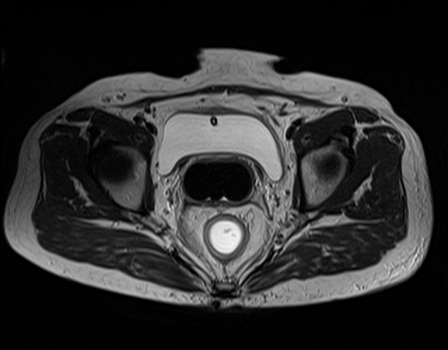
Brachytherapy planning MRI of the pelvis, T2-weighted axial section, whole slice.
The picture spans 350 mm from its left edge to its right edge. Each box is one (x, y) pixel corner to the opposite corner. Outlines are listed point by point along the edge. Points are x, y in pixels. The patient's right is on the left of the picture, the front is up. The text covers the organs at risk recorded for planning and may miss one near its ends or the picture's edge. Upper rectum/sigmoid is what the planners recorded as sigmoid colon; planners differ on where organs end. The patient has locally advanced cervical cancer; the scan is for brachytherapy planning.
Level: about 2.5 cm cranial to the center of the femoral heads. Organs at risk on this slice: the urinary bladder, the rectum and both femoral heads.
The urinary bladder is seen at outline 198,107 237,109 266,123 279,142 284,161 282,175 277,179 270,178 249,154 189,156 168,174 160,174 157,163 165,121 178,111 189,111.
The rectum occupies outline 221,214 237,216 242,221 247,231 247,238 242,247 231,258 213,256 207,249 205,238 205,224 216,216.
Right femoral head: outline 115,151 123,154 130,161 130,172 123,181 108,179 100,172 102,158 107,154.
The left femoral head is seen at outline 326,153 339,157 339,170 332,178 319,178 314,171 314,164 321,154.